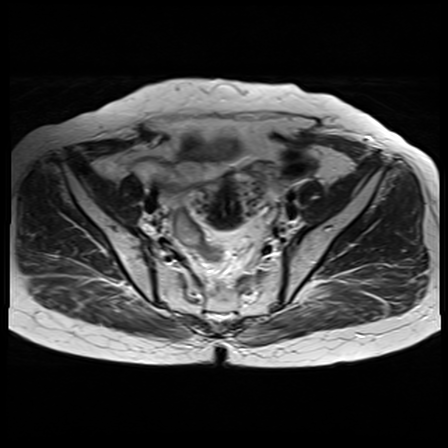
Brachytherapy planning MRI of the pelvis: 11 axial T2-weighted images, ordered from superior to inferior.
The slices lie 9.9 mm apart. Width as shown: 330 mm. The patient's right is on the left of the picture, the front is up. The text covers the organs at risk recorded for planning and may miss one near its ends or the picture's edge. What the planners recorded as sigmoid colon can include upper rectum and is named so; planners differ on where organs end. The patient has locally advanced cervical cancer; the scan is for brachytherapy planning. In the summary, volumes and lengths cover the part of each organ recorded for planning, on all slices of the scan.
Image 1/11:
This image is taken about 6 cm above the center of the femoral heads. Organs at risk on this slice: the bladder and the upper rectum/sigmoid. The upper rectum/sigmoid is seen to the patient's right of the midline.
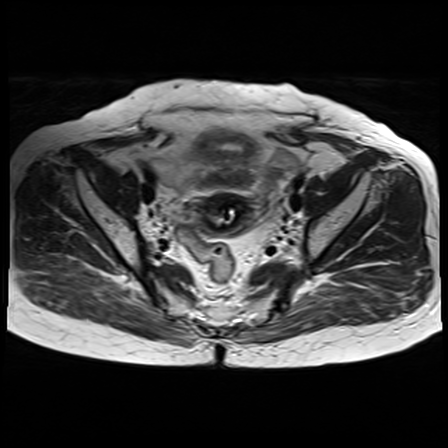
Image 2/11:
This image is taken about 5 cm above the center of the femoral heads. Organs at risk on this image: the bladder and the upper rectum/sigmoid. This slice cuts the bladder in two places.
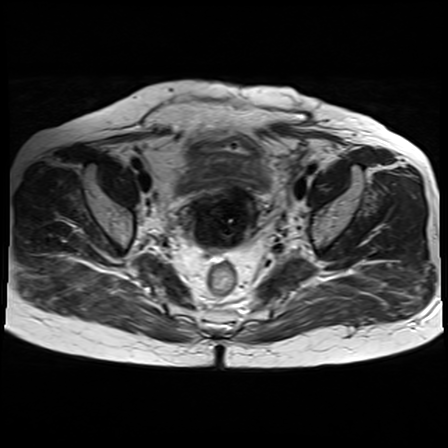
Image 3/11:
Level: about 4 cm above the center of the femoral heads. Organs at risk on this slice: the bladder and the rectum.
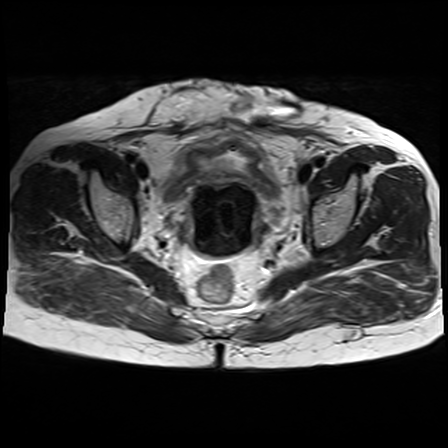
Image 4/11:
The slice passes about 3 cm cranial to the center of the femoral heads. Organs at risk on this image: the bladder and the rectum. The bladder is 8.6 x 5.1 cm in width and depth on this image.
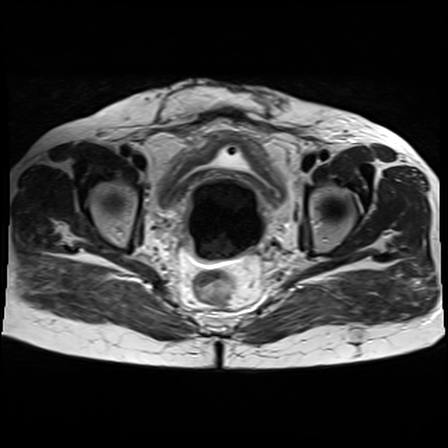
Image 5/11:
The slice passes about 2 cm above the center of the femoral heads. Organs at risk on this slice: the bladder and the rectum. The bladder is 9.4 x 5.6 cm in width and depth on this image.
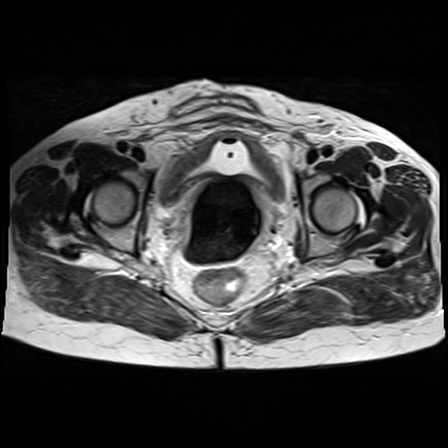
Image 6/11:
Level: about 1 cm cranial to the center of the femoral heads. Organs at risk on this image: the bladder, the rectum and both femoral heads. A gap of 54 mm separates the bladder from the rectum on this image.
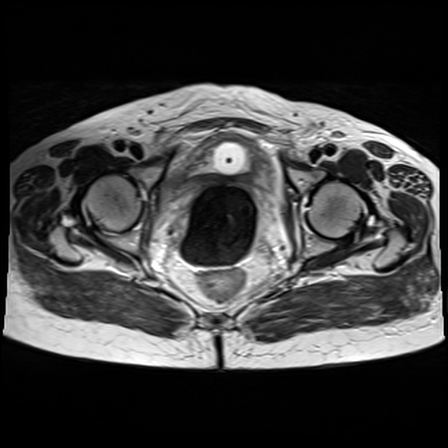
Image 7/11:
This image is taken near the widest part of the femoral heads. Organs at risk on this image: the bladder, the rectum and both femoral heads. The rectum is 3.7 x 2.8 cm in width and depth here.
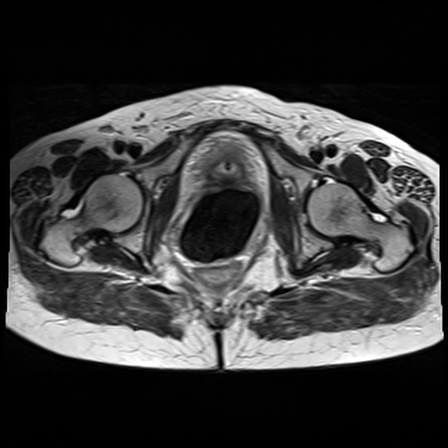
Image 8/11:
Level: about 1 cm below the center of the femoral heads. This slice includes the bladder and the rectum.
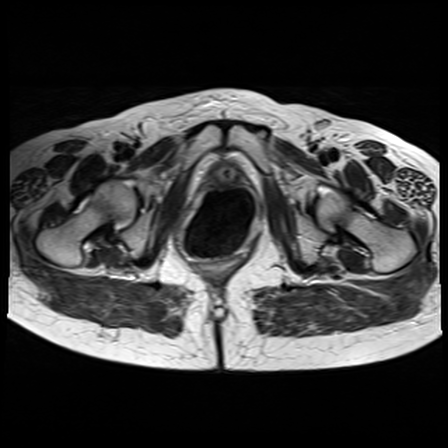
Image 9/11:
This image is taken about 2 cm below the center of the femoral heads. This slice includes the rectum. The rectum is 3.7 x 1.9 cm in width and depth here.
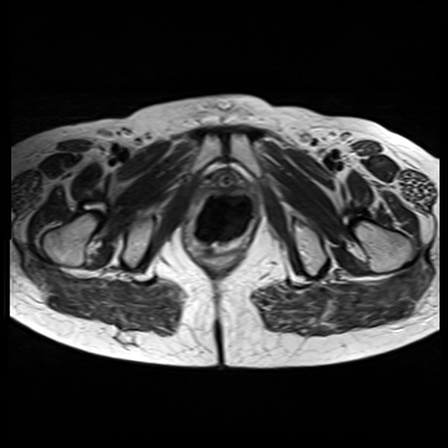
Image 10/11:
The slice passes about 3 cm below the center of the femoral heads. This slice includes the rectum.
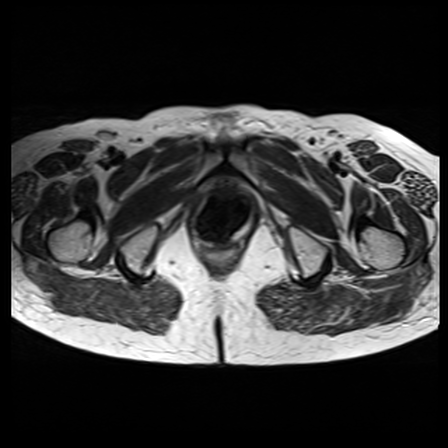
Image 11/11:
This image is taken about 4 cm caudal to the center of the femoral heads. Organs at risk on this image: the rectum.
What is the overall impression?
The bladder takes up about 151 mL and is 7.9 cm tall as recorded. The recorded part of the rectum is 8.2 cm tall, about 44 mL. Upper rectum/sigmoid, recorded part: about 18 mL over 2.3 cm in height. The rectum is deepest on image 4 (29 mm front to back). The femoral heads are widest near image 7.